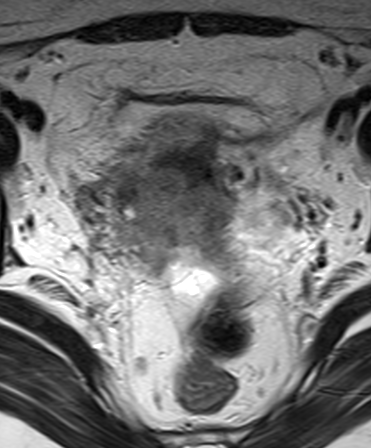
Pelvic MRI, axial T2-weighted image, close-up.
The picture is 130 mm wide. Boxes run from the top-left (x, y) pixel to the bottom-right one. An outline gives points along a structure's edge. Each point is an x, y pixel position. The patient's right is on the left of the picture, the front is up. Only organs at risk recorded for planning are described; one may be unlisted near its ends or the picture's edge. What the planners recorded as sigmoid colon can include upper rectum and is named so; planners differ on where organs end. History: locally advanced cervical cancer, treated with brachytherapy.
The urinary bladder measures 5.6 x 1.7 cm (width x depth). The rectum measures 2.6 x 4.0 cm (width x depth).
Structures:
- Urinary bladder: box (109, 91) to (267, 138)
- Rectum: box (173, 298) to (247, 412)